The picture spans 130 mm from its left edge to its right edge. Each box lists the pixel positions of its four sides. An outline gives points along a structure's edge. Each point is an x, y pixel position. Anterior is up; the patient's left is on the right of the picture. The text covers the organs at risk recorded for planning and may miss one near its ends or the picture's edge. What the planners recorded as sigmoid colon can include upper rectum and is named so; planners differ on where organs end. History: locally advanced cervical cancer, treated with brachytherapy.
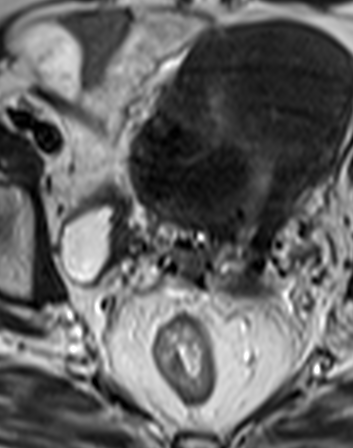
Brachytherapy planning MRI of the pelvis, axial T2-weighted image, close-up.
The rectum is 22 x 34 mm in width and depth here.
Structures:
- Bladder: box left=58, top=180, right=145, bottom=288
- Rectum: box left=153, top=313, right=213, bottom=404